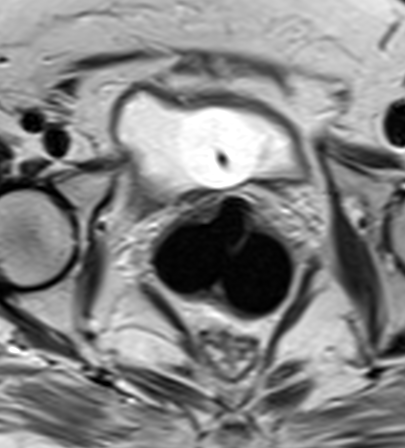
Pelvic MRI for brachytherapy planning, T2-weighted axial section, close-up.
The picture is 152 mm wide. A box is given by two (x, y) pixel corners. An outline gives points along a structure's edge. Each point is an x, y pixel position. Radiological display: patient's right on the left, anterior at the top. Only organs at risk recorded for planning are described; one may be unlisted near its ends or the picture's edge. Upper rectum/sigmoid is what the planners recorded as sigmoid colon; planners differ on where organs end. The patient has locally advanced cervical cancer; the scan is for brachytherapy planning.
The bladder is 72 x 46 mm in width and depth on this image. The bladder and the rectum lie 48 mm apart at their closest.
[{"name": "bladder", "at": "outline (132, 91) (236, 97) (266, 106) (292, 126) (303, 149) (303, 167) (292, 178) (257, 175) (236, 187) (199, 190) (161, 210) (143, 210) (135, 202) (132, 164) (114, 135) (114, 114)"}, {"name": "rectum", "at": "outline (207, 329) (213, 332) (231, 332) (234, 335) (248, 335) (254, 338) (257, 347) (245, 373) (239, 376) (228, 376) (213, 367) (199, 344) (202, 332)"}]